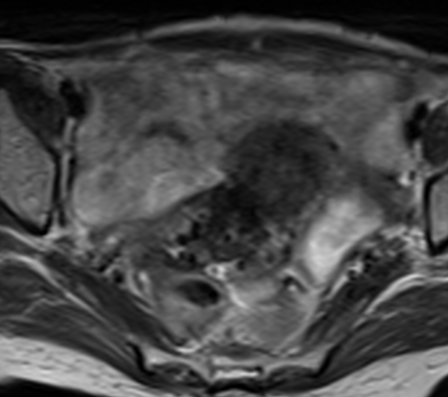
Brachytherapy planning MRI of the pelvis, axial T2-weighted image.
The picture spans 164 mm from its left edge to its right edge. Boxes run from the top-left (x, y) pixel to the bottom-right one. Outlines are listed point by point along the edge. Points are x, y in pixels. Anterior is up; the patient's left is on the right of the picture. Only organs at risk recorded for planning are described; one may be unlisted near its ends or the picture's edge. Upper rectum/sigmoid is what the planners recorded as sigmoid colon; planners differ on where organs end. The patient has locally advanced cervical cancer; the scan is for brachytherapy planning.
The upper rectum/sigmoid lies across the midline.
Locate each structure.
The upper rectum/sigmoid occupies box (140, 254) to (311, 353).